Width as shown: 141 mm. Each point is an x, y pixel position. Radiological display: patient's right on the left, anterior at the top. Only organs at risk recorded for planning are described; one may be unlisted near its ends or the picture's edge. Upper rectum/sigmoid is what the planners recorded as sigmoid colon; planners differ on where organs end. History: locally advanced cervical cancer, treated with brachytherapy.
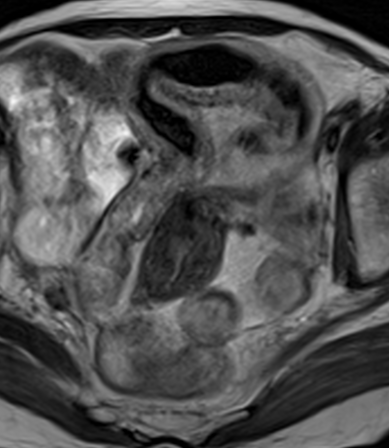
MRI of the female pelvis, axial T2-weighted image, magnified view.
Organs at risk on this slice: the bladder. The bladder measures 8 x 9 mm (width x depth).
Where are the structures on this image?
The bladder lies at (127, 150).